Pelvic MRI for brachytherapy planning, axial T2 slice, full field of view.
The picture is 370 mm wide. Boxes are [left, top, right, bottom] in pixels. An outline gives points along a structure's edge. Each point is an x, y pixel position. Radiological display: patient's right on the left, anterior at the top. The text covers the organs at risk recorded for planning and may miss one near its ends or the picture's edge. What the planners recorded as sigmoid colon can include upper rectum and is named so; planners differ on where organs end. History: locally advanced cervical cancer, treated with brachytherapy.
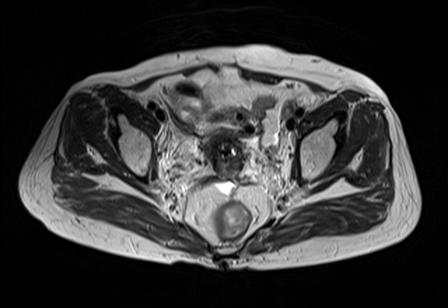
Level: about 2.5 cm cranial to the center of the femoral heads. Organs at risk on this image: the urinary bladder and the rectum. The urinary bladder measures 5.8 x 3.4 cm (width x depth). The rectum measures 3.4 x 3.4 cm (width x depth).
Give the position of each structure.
The urinary bladder is seen at outline 262,95 272,95 275,98 275,104 266,111 266,115 262,119 263,129 258,135 242,135 237,126 216,125 206,119 210,114 224,107 247,108 258,97.
The rectum lies at outline 231,200 240,202 251,213 252,221 237,240 221,240 214,231 213,214 220,206.